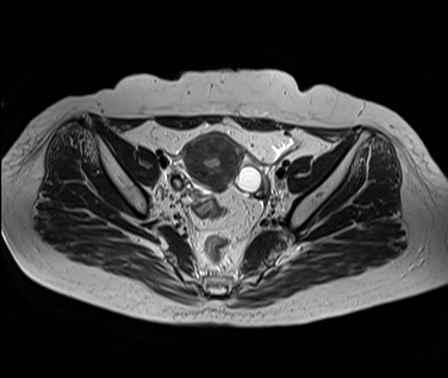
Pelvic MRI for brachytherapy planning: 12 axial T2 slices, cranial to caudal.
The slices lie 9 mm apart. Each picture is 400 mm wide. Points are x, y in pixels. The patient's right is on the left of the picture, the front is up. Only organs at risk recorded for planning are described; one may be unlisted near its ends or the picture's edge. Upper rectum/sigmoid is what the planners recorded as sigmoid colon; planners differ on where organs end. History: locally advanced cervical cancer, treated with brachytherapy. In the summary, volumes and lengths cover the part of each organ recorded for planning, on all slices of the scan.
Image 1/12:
This image is taken about 5.5 cm cranial to the center of the femoral heads. Points: upper rectum/sigmoid colon (212, 244).
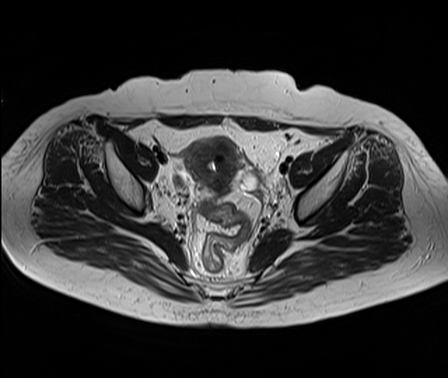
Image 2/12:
This image is taken about 4.5 cm above the center of the femoral heads. Points: upper rectum/sigmoid colon (226, 213). The upper rectum/sigmoid colon lies across the midline.
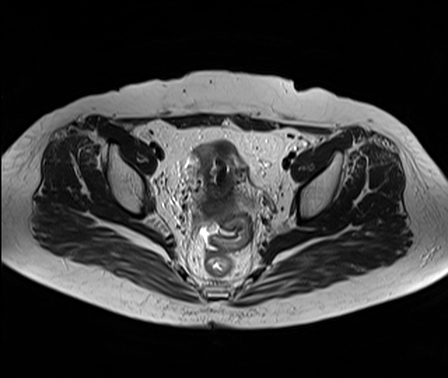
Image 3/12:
Level: about 4 cm cranial to the center of the femoral heads. Points: upper rectum/sigmoid colon (213, 261). The upper rectum/sigmoid colon lies across the midline.
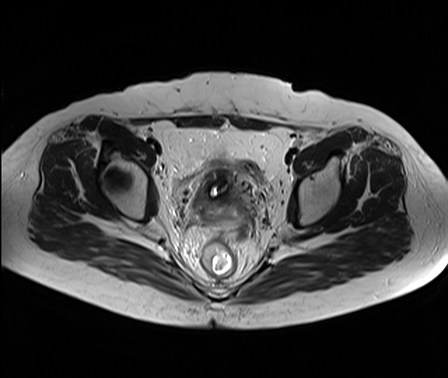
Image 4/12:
The slice passes about 3 cm cranial to the center of the femoral heads. Points: bladder (244, 165), rectum (217, 258).
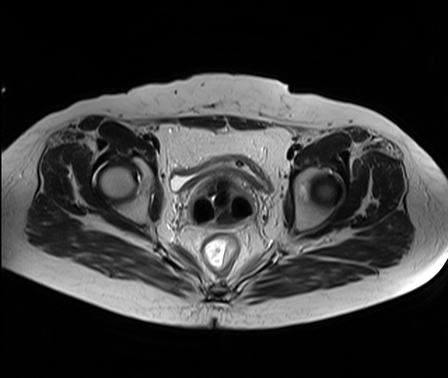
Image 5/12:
Level: about 2 cm cranial to the center of the femoral heads. Points: bladder (179, 178), rectum (220, 251), right femoral head (116, 182), left femoral head (322, 189).
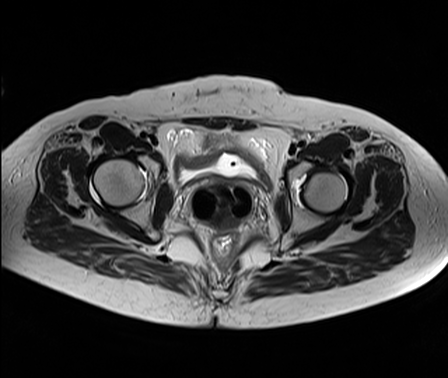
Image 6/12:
This image is taken about 1 cm cranial to the center of the femoral heads. Points: bladder (223, 154), rectum (223, 245), right femoral head (119, 182), left femoral head (325, 191).
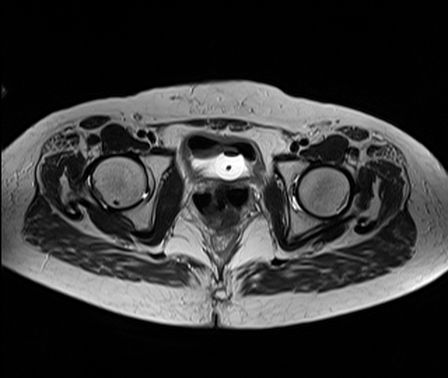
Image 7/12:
Level: near the widest part of the femoral heads. Points: bladder (205, 156), rectum (220, 242), right femoral head (122, 182), left femoral head (322, 191). The rectum measures 24 x 19 mm (width x depth). A gap of 46 mm separates the bladder from the rectum on this image.
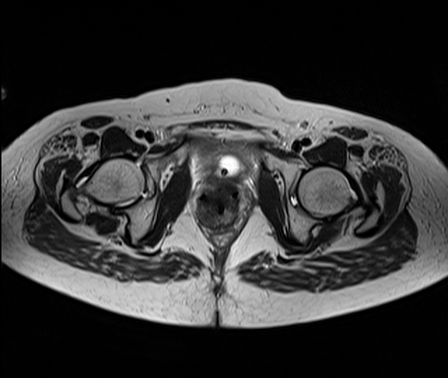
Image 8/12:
The slice passes about 1 cm below the center of the femoral heads. Points: bladder (217, 160), rectum (223, 238), left femoral head (324, 191).
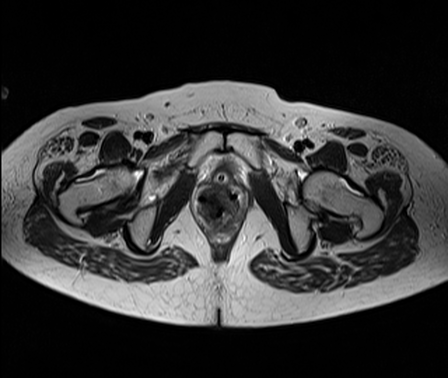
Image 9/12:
This image is taken about 1.5 cm caudal to the center of the femoral heads. Points: rectum (221, 235).
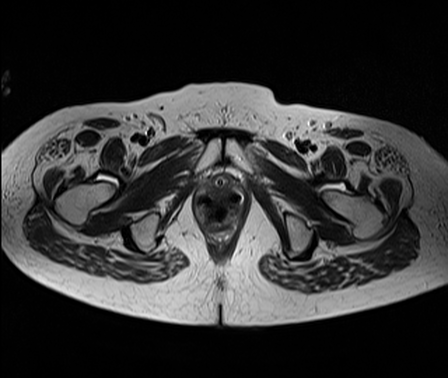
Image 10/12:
The slice passes about 2.5 cm caudal to the center of the femoral heads. Points: rectum (220, 235).
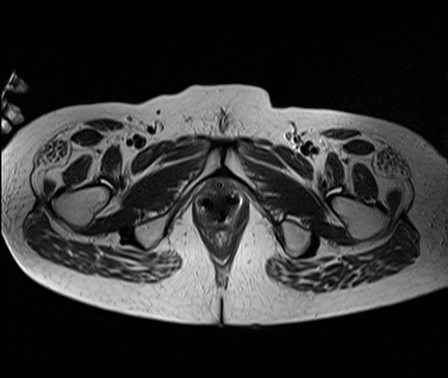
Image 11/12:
The slice passes about 3.5 cm below the center of the femoral heads. Points: rectum (220, 238). The rectum is 22 x 19 mm in width and depth here.
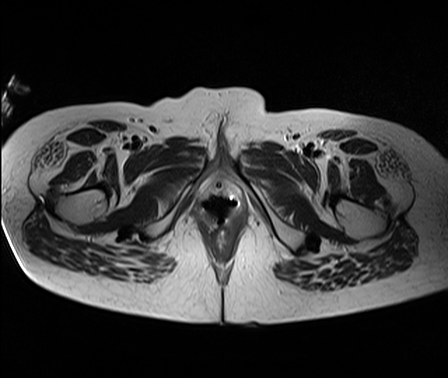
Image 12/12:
The slice passes about 4.5 cm below the center of the femoral heads. Points: rectum (223, 240).
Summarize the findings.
- Bladder, as recorded: about 82 mL, 5.1 cm tall.
- Rectum, recorded part: about 35 mL over 7.5 cm.
- Upper rectum/sigmoid colon, recorded part: about 33 mL over 2.7 cm in height.
- The rectum is deepest on image 5 (39 mm front to back).
- The femoral heads are widest near image 7.